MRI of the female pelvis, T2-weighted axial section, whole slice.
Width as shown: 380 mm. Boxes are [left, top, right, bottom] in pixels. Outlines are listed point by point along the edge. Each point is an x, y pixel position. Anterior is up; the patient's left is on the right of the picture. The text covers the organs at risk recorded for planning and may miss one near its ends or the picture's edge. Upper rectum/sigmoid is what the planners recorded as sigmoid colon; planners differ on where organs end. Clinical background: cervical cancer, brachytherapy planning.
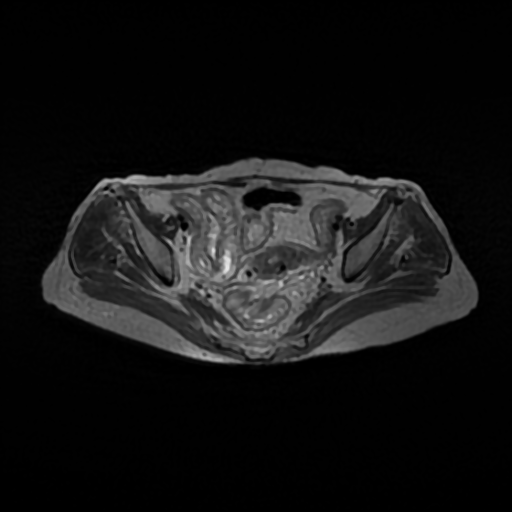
Level: about 3.5 cm above the center of the femoral heads. This slice includes the upper rectum/sigmoid colon. The upper rectum/sigmoid colon lies across the midline.
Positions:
- Upper rectum/sigmoid colon: outline 235,288 248,292 247,299 267,299 273,296 285,297 288,300 288,310 278,324 260,330 248,331 240,326 223,306 226,293